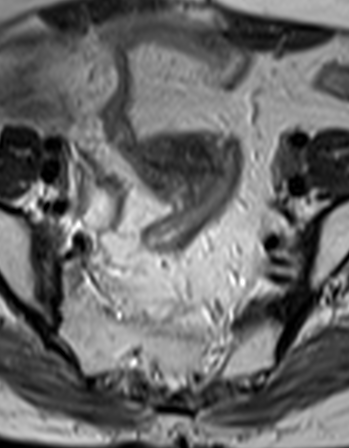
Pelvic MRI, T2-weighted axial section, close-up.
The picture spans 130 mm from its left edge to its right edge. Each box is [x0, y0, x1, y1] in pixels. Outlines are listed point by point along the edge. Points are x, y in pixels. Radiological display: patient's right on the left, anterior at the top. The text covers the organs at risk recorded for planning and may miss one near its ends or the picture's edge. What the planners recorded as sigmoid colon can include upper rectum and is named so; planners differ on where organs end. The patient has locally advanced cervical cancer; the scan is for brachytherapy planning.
This slice includes the upper rectum/sigmoid colon. The upper rectum/sigmoid colon lies across the midline.
Structures:
- Upper rectum/sigmoid colon: outline 231,138 240,144 240,162 228,194 194,231 178,240 153,243 147,237 147,231 159,218 190,200 206,184 221,162 225,144